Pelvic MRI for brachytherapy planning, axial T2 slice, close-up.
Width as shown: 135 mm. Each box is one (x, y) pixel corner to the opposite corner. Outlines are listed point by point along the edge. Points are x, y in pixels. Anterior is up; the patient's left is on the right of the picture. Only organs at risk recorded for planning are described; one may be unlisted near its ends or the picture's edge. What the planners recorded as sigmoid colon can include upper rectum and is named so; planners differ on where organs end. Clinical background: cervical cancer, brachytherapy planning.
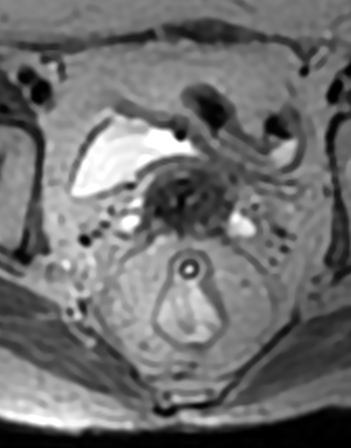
Organs at risk on this image: the urinary bladder and the rectum. The urinary bladder is 90 x 46 mm in width and depth on this image. The rectum measures 29 x 38 mm (width x depth).
Urinary bladder: box (71, 81) to (304, 202).
The rectum is seen at box (150, 248) to (225, 348).